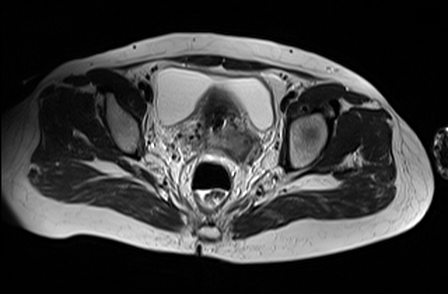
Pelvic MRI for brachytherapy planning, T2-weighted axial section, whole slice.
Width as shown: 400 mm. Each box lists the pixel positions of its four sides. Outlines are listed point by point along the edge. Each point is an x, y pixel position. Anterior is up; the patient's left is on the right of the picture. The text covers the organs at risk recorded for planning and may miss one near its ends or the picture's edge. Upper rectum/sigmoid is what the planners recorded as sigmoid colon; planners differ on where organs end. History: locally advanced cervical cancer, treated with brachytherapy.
This image is taken about 2 cm above the center of the femoral heads. The bladder is 106 x 56 mm in width and depth on this image.
The bladder lies at box left=155, top=66, right=273, bottom=128.
The rectum occupies box left=192, top=160, right=230, bottom=210.